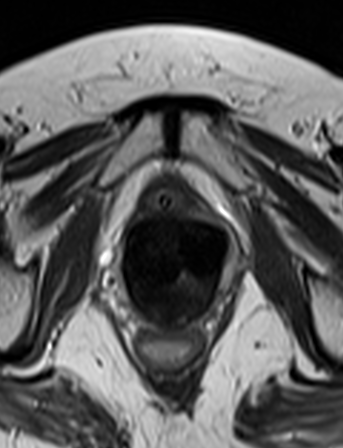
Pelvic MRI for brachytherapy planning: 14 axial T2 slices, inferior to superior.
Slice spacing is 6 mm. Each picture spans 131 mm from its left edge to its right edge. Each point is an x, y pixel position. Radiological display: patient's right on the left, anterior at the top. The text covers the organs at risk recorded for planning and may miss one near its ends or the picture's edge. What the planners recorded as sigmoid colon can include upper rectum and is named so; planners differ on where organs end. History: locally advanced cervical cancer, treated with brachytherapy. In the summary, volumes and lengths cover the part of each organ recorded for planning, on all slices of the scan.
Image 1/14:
Points: rectum (161, 350).
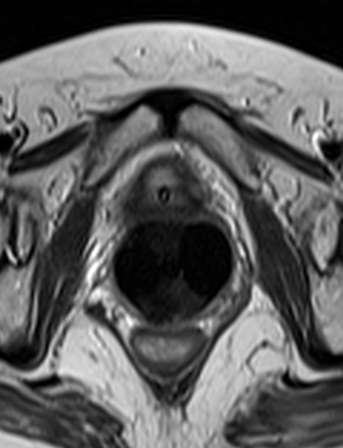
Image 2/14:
Points: bladder (164, 184), rectum (167, 353). The bladder and the rectum lie 45 mm apart at their closest.
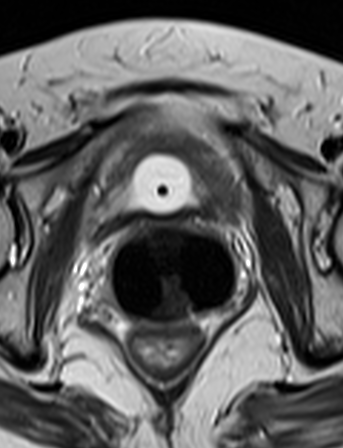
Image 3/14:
Points: bladder (178, 173), rectum (164, 353). A gap of 40 mm separates the bladder from the rectum on this image.
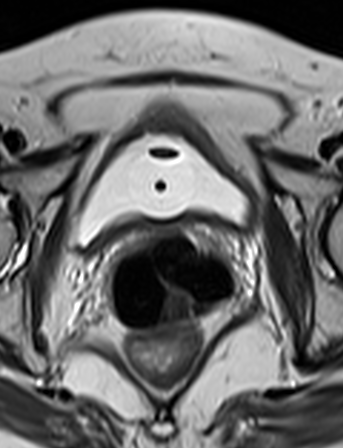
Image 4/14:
Points: bladder (167, 167), rectum (161, 359). The bladder is 72 x 57 mm in width and depth on this image. The rectum is 27 x 24 mm in width and depth here.
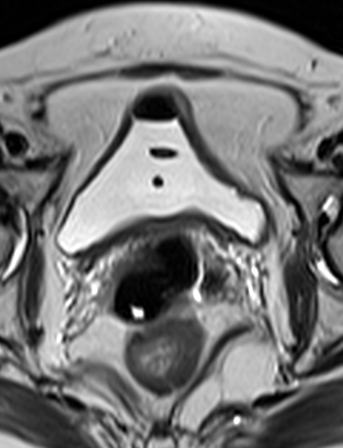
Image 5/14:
Points: bladder (158, 164), rectum (161, 356). The bladder is 82 x 65 mm in width and depth on this image. A gap of 36 mm separates the bladder from the rectum on this image.
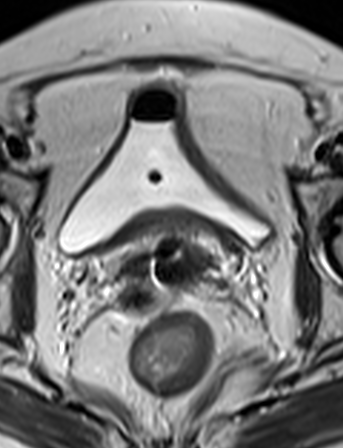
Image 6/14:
Points: bladder (158, 167), rectum (170, 356). The bladder measures 84 x 69 mm (width x depth). The rectum is 32 x 34 mm in width and depth here.
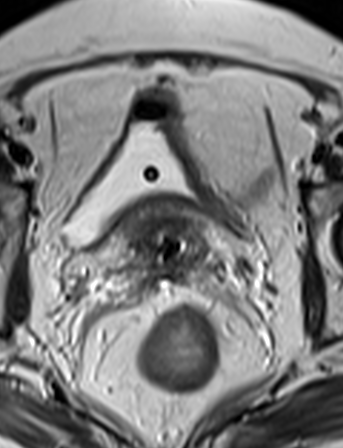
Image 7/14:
Points: bladder (150, 161), rectum (178, 353).
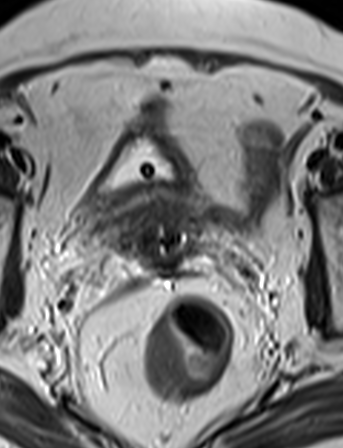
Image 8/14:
Points: bladder (144, 158), rectum (187, 347). The bladder measures 48 x 50 mm (width x depth).
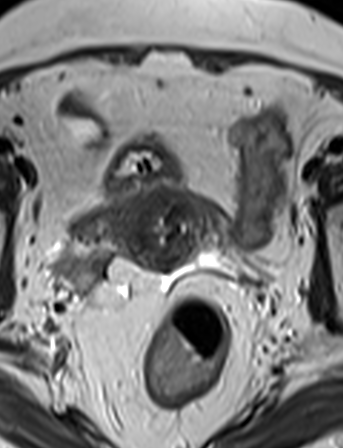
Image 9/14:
Points: bladder (144, 158), rectum (193, 339).
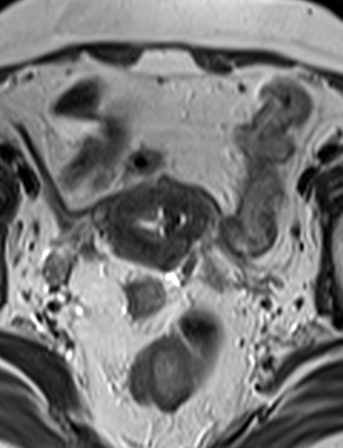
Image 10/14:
Points: bladder (141, 161), rectum (170, 370). The bladder is 13 x 11 mm in width and depth on this image.
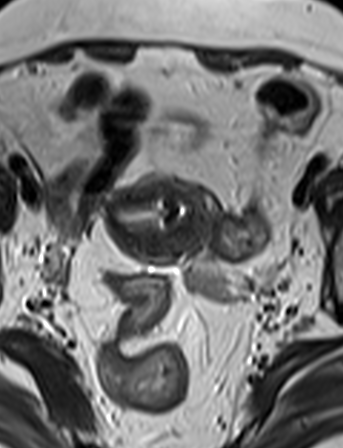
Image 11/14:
Points: upper rectum/sigmoid colon (158, 379).
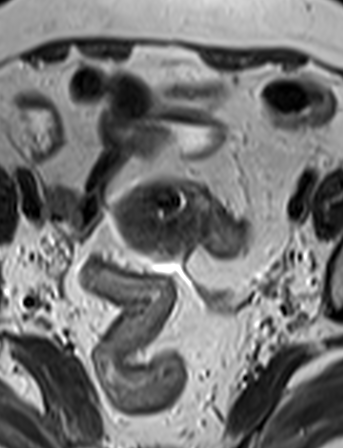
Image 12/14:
Points: upper rectum/sigmoid colon (144, 302).
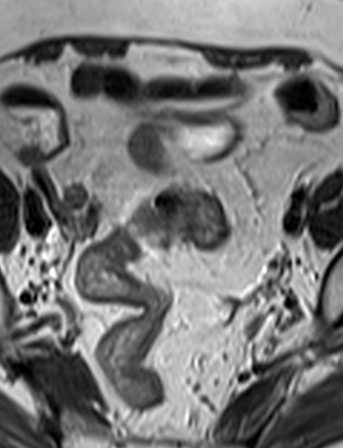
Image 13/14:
Points: upper rectum/sigmoid colon (104, 273). The upper rectum/sigmoid colon lies to the patient's right of the midline.
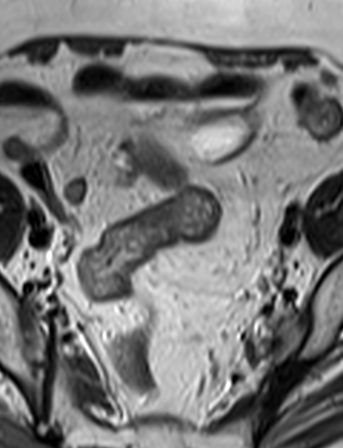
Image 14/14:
Points: upper rectum/sigmoid colon (110, 273). The upper rectum/sigmoid colon lies across the midline.
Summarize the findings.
The bladder takes up about 76 mL and is 5.4 cm tall as recorded. The recorded part of the rectum is 6.3 cm tall, about 40 mL. Upper rectum/sigmoid colon, recorded part: about 32 mL over 2.4 cm in height. The rectum is deepest on image 9 (44 mm front to back).